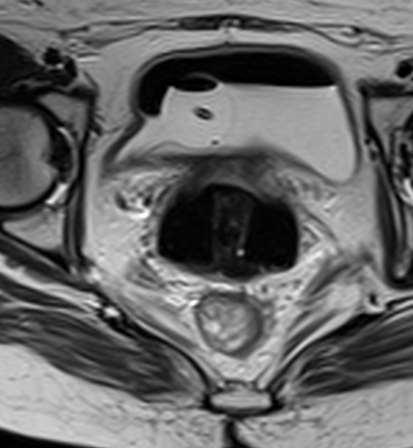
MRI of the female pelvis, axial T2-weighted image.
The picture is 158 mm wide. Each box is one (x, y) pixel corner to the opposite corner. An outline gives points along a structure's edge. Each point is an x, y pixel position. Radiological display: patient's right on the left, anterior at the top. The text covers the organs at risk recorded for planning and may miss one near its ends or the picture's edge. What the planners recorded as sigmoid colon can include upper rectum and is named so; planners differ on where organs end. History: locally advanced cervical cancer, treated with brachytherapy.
The urinary bladder measures 10.1 x 5.3 cm (width x depth). The rectum measures 2.5 x 2.3 cm (width x depth). A gap of 52 mm separates the urinary bladder from the rectum on this image.
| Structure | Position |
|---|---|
| urinary bladder | box (100, 44) to (363, 182) |
| rectum | box (195, 292) to (260, 352) |